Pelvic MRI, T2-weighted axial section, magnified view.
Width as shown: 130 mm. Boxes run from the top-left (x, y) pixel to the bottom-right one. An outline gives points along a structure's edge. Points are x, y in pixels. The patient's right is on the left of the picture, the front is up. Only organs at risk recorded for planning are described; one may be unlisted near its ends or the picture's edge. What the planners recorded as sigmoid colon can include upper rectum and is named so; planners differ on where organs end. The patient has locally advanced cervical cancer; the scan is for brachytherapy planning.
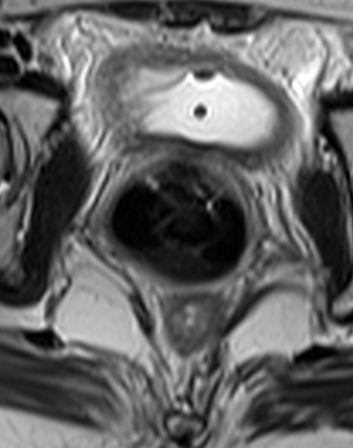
Organs at risk on this image: the urinary bladder and the rectum. The rectum is 22 x 21 mm in width and depth here. The urinary bladder and the rectum lie 52 mm apart at their closest.
The urinary bladder occupies outline 127,45 188,45 253,66 287,93 287,134 260,158 215,144 117,134 100,110 96,79.
Rectum: outline 171,297 215,297 222,304 219,321 188,351 178,351 164,327 164,304.